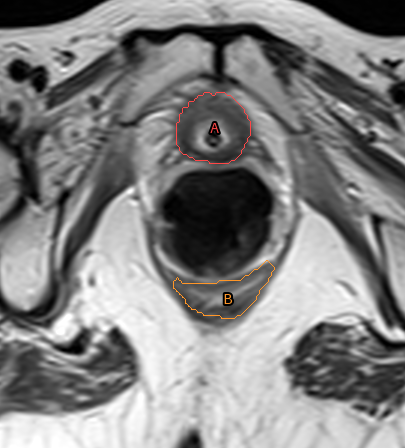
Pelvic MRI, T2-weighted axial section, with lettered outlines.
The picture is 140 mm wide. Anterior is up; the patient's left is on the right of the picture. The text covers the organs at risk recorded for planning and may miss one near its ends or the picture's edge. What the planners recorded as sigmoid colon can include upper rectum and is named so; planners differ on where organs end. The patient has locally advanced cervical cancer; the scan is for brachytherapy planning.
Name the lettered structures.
A: urinary bladder
B: rectum
The urinary bladder measures 2.6 x 2.5 cm (width x depth).